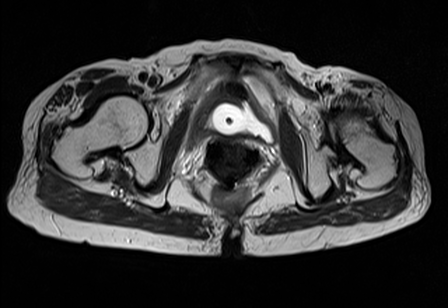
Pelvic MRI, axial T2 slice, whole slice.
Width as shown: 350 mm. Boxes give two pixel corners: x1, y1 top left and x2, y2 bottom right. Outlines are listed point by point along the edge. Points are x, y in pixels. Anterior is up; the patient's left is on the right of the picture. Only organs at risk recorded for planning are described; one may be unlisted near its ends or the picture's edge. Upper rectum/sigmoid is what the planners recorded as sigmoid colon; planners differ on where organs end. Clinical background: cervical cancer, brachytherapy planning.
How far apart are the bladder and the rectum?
The bladder and the rectum lie 34 mm apart at their closest.
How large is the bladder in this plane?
The bladder is 7.2 x 5.6 cm in width and depth on this image.
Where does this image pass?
The slice passes about 1.5 cm caudal to the center of the femoral heads.
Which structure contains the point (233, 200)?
Rectum.
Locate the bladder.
Box x1=186 y1=81 x2=278 y2=152.